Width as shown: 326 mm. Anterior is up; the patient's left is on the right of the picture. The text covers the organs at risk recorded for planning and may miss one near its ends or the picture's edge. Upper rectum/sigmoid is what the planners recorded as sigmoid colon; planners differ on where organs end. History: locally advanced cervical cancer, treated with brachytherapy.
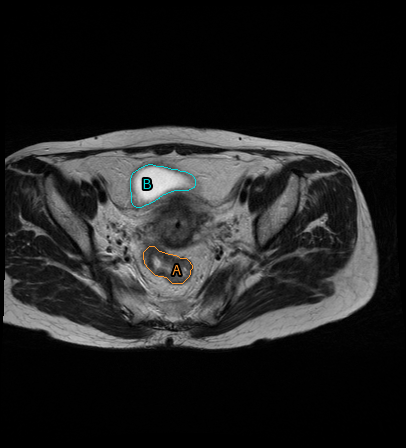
Pelvic MRI, axial T2 slice, with some structures outlined and lettered.
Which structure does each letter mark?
A: upper rectum/sigmoid
B: bladder
Level: about 4 cm above the center of the femoral heads. The bladder measures 5.3 x 3.5 cm (width x depth). The upper rectum/sigmoid is seen across the midline.